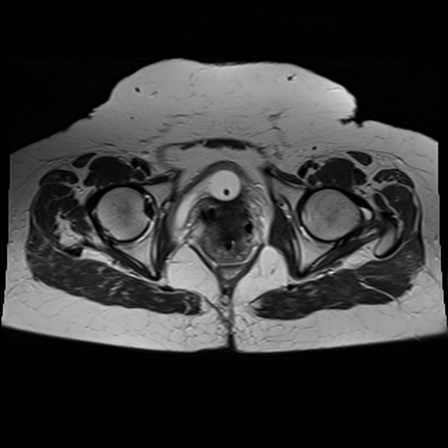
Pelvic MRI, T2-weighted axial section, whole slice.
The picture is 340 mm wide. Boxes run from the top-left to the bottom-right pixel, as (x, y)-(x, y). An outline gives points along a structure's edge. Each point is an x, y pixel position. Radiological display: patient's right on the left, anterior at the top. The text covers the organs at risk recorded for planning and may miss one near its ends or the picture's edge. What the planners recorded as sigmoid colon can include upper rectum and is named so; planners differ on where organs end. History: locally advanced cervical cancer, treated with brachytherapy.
Level: near the widest part of the femoral heads. The urinary bladder is 5.7 x 5.3 cm in width and depth on this image. The rectum is 2.3 x 1.3 cm in width and depth here. The urinary bladder and the rectum lie 41 mm apart at their closest. In this plane the right femoral head is 4.3 cm across and the left 4.4 cm.
Urinary bladder: outline (217, 161) (234, 163) (245, 172) (244, 192) (233, 200) (223, 200) (209, 195) (203, 196) (189, 213) (182, 227) (179, 230) (174, 230) (171, 227) (171, 213) (182, 188) (207, 165).
Rectum: box (217, 263)-(247, 279).
Right femoral head: box (98, 188)-(147, 241).
Left femoral head: box (302, 189)-(359, 238).